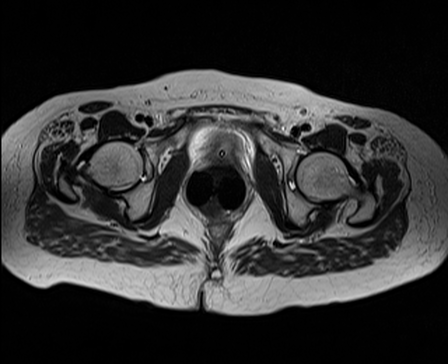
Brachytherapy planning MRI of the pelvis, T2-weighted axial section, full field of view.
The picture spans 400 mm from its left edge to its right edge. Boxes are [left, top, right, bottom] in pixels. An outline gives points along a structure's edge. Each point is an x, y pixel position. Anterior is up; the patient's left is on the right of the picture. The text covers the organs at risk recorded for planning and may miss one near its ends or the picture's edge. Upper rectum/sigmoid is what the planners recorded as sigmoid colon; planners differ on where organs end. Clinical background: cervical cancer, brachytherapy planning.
Level: about 1 cm caudal to the center of the femoral heads. The rectum is 21 x 18 mm in width and depth here. A gap of 57 mm separates the bladder from the rectum on this image.
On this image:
- Bladder: outline 226,133 234,139 233,154 230,157 207,158 205,156 206,150 220,136
- Rectum: outline 223,221 228,221 231,226 221,238 216,240 212,235 209,227 212,224 219,224